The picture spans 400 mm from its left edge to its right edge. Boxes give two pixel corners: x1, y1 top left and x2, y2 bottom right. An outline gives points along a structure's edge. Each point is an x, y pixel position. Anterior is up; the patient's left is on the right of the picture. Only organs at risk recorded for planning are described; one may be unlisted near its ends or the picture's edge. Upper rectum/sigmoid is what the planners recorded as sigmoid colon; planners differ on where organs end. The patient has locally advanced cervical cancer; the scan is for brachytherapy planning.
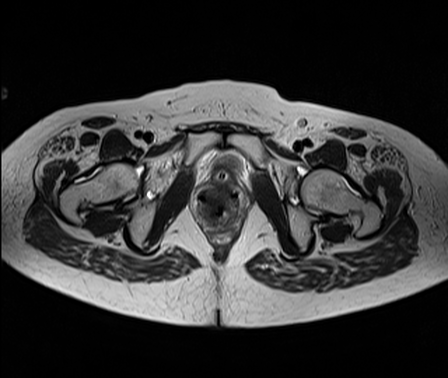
Pelvic MRI, axial T2-weighted image.
The slice passes about 1.5 cm caudal to the center of the femoral heads. Organs at risk on this image: the bladder and the rectum. The rectum measures 2.8 x 1.6 cm (width x depth).
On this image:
- Bladder: outline 223,156 237,156 242,161 244,170 240,174 234,174 228,170 217,168 214,164
- Rectum: outline 230,227 234,227 237,234 231,241 224,244 216,244 207,235 210,231 217,233